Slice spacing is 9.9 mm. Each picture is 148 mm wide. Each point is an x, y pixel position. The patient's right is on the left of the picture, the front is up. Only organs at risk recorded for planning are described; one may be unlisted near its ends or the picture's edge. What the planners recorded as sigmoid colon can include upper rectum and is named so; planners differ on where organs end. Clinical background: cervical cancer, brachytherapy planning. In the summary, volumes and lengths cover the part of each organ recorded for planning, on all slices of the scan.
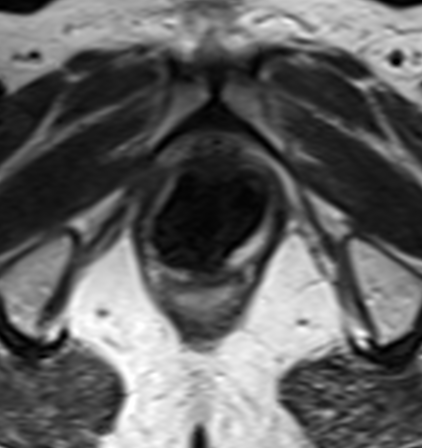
Pelvic MRI for brachytherapy planning: 11 axial T2 slices, caudal to cranial.
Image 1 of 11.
Points: rectum (215, 301).
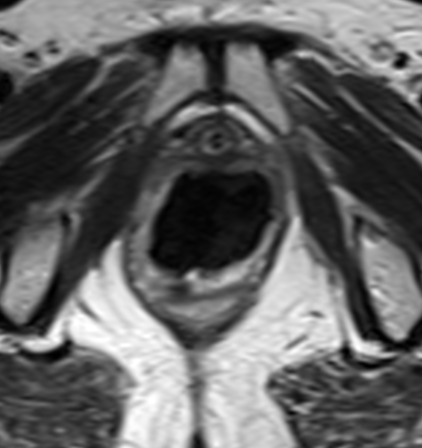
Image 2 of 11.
Points: rectum (210, 309).
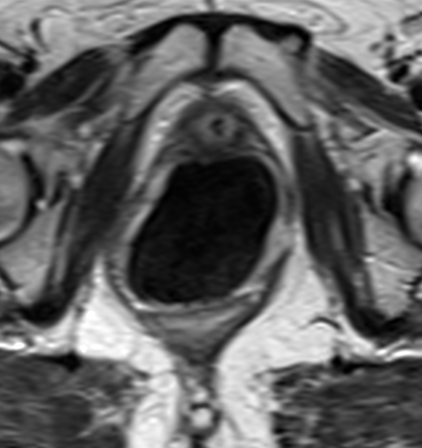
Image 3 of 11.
Points: rectum (201, 327).
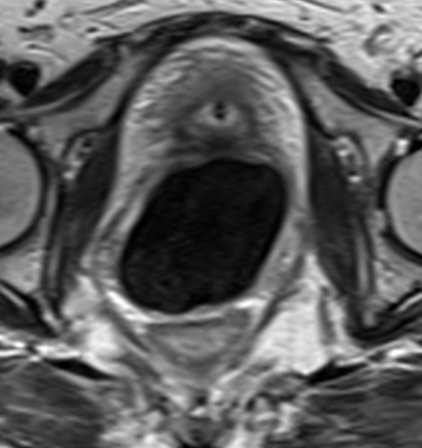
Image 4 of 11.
Points: urinary bladder (227, 104), rectum (210, 339). A gap of 56 mm separates the urinary bladder from the rectum on this image.
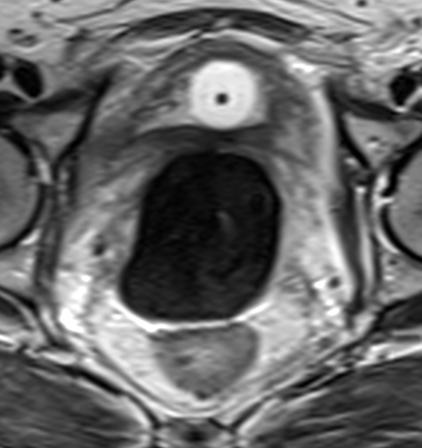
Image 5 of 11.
Points: urinary bladder (207, 89), rectum (201, 362). The urinary bladder is 7.6 x 4.3 cm in width and depth on this image. The rectum measures 3.7 x 2.8 cm (width x depth). A gap of 59 mm separates the urinary bladder from the rectum on this image.
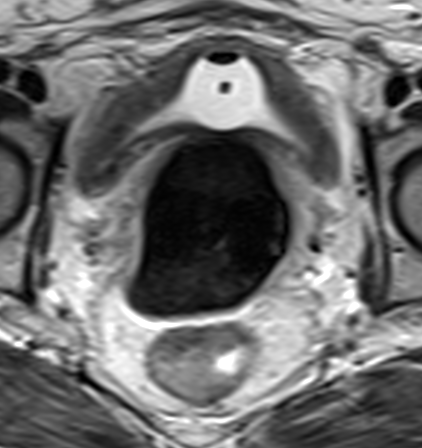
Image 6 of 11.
Points: urinary bladder (224, 83), rectum (201, 362). The urinary bladder is 9.5 x 5.7 cm in width and depth on this image.
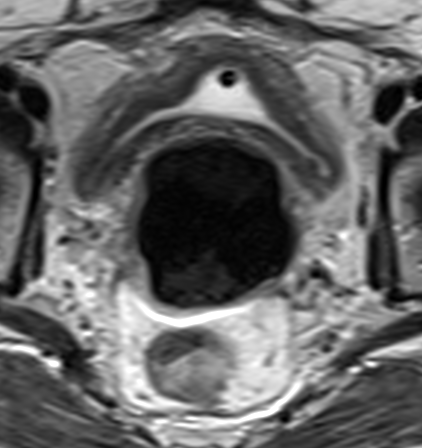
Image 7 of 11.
Points: urinary bladder (236, 80), rectum (195, 365).
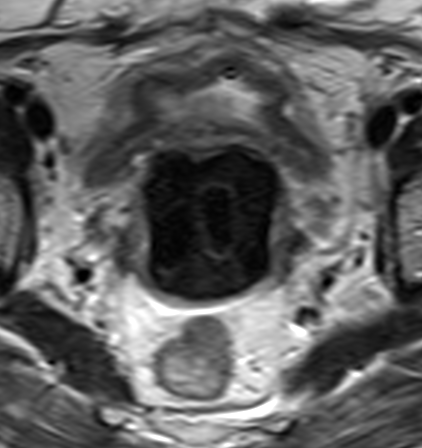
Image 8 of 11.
Points: urinary bladder (224, 86), rectum (195, 359). The urinary bladder measures 8.6 x 5.1 cm (width x depth). The rectum measures 2.8 x 2.9 cm (width x depth).
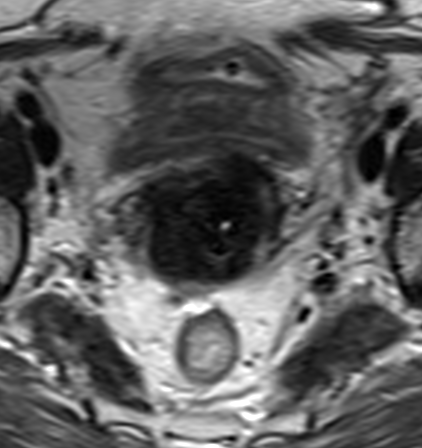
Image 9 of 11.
Points: urinary bladder (239, 98), rectum (207, 345). The urinary bladder is 7.0 x 4.5 cm in width and depth on this image. The rectum measures 2.2 x 2.6 cm (width x depth).
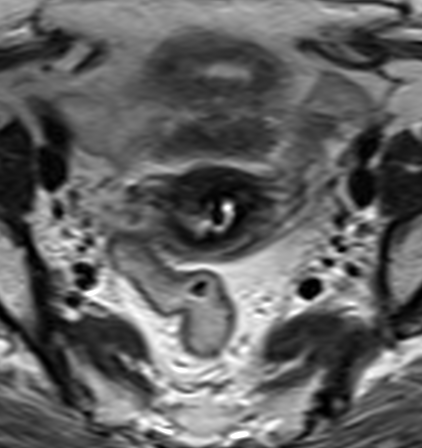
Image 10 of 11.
Points: urinary bladder (part 1) (186, 69), urinary bladder (part 2) (171, 142), upper rectum/sigmoid (204, 327). The urinary bladder appears as two separate parts on this slice.
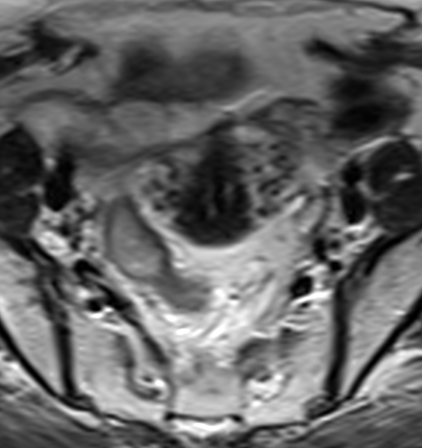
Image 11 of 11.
Points: urinary bladder (148, 77), upper rectum/sigmoid (133, 245). The urinary bladder is 4.6 x 2.4 cm in width and depth on this image. The upper rectum/sigmoid is seen to the patient's right of the midline.
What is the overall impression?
The urinary bladder takes up about 151 mL and is 7.9 cm tall as recorded. Rectum, recorded part: about 44 mL over 8.2 cm. Upper rectum/sigmoid, recorded part: about 18 mL over 2.3 cm in height. The rectum is deepest on image 8 (29 mm front to back).